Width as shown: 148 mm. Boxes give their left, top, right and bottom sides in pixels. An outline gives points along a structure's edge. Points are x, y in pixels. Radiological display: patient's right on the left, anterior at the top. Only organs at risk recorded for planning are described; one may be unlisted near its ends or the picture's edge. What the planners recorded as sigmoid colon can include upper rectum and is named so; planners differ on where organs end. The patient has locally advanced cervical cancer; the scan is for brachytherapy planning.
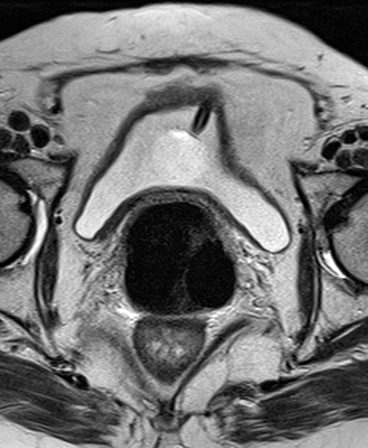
Pelvic MRI, axial T2-weighted image, close-up.
The bladder is 88 x 68 mm in width and depth on this image. The rectum measures 30 x 28 mm (width x depth). The bladder and the rectum lie 36 mm apart at their closest.
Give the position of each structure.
The bladder occupies outline (174, 83) (216, 92) (235, 160) (285, 212) (289, 238) (283, 249) (263, 249) (212, 198) (159, 187) (132, 198) (97, 240) (73, 237) (86, 184) (115, 134) (150, 92).
The rectum lies at outline (142, 316) (164, 321) (201, 319) (206, 324) (207, 335) (199, 353) (187, 372) (173, 383) (159, 384) (140, 367) (134, 336) (136, 324).